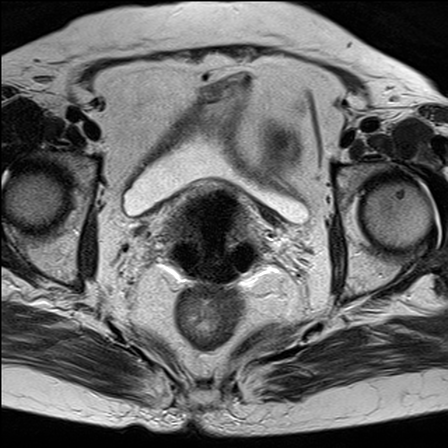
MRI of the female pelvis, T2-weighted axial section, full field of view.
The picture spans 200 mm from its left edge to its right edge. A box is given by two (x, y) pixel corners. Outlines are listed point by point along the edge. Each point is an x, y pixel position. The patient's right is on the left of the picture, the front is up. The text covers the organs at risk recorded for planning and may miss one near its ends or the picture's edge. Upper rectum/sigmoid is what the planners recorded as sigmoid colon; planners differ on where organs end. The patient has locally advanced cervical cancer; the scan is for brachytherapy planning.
This image is taken about 1 cm cranial to the center of the femoral heads. The bladder measures 86 x 68 mm (width x depth). The rectum measures 31 x 30 mm (width x depth). The bladder and the rectum lie 38 mm apart at their closest.
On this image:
- Bladder: outline (240, 72) (251, 80) (251, 102) (235, 133) (240, 160) (304, 196) (311, 205) (310, 216) (293, 223) (223, 178) (203, 178) (149, 212) (123, 213) (123, 186) (188, 108) (196, 90)
- Rectum: outline (199, 283) (220, 291) (234, 287) (242, 303) (242, 312) (233, 333) (213, 349) (192, 346) (175, 325) (175, 303) (179, 293)
- Right femoral head: outline (24, 171) (45, 174) (60, 185) (59, 209) (39, 223) (24, 223) (13, 219) (7, 216) (2, 206) (4, 182)
- Left femoral head: outline (391, 178) (405, 178) (416, 184) (426, 192) (433, 206) (429, 230) (406, 248) (378, 241) (367, 233) (361, 221) (361, 207) (368, 193)